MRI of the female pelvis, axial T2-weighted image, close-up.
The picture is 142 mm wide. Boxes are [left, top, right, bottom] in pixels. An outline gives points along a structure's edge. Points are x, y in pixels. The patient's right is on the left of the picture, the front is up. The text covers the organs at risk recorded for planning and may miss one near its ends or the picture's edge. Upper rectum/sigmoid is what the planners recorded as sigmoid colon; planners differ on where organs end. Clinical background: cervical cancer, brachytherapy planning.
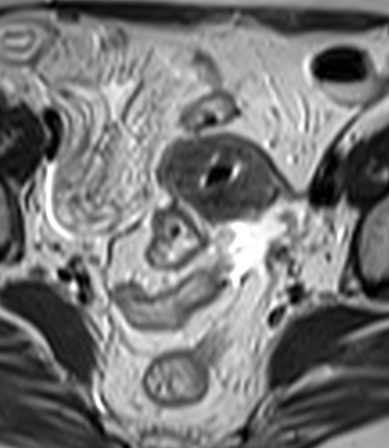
The upper rectum/sigmoid appears as two separate parts on this slice.
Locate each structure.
Upper rectum/sigmoid (part 1): box [115, 273, 222, 329].
The upper rectum/sigmoid (part 2) occupies box [144, 330, 225, 401].